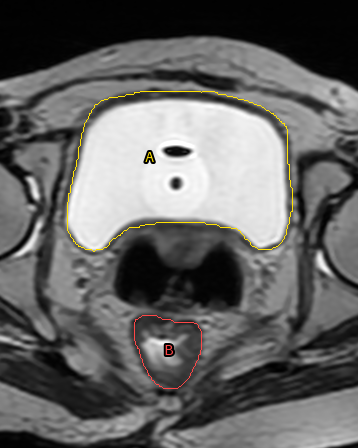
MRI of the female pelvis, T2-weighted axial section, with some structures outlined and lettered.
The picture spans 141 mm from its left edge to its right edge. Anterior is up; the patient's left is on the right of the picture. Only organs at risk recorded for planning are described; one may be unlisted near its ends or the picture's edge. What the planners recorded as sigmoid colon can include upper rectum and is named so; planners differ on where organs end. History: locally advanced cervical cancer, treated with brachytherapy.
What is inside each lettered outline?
A: bladder
B: rectum
The bladder is 89 x 63 mm in width and depth on this image. A gap of 30 mm separates the bladder from the rectum on this image.